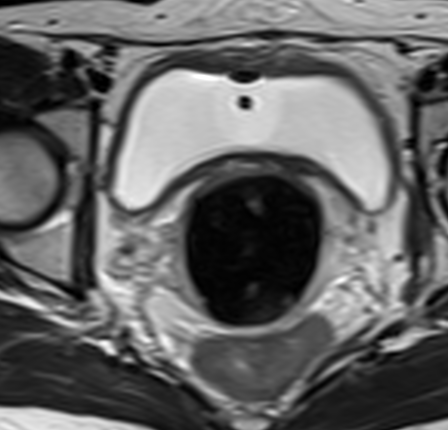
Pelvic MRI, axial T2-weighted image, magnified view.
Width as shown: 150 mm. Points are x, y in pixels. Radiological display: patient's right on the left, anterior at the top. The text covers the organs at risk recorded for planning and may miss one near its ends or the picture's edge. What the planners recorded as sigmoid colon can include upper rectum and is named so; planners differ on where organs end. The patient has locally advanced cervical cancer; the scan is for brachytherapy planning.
Organs at risk on this image: the bladder and the rectum. The bladder is 9.9 x 5.5 cm in width and depth on this image. The rectum is 4.5 x 2.8 cm in width and depth here. A gap of 40 mm separates the bladder from the rectum on this image.
The bladder is seen at (193, 109).
The rectum lies at (251, 369).